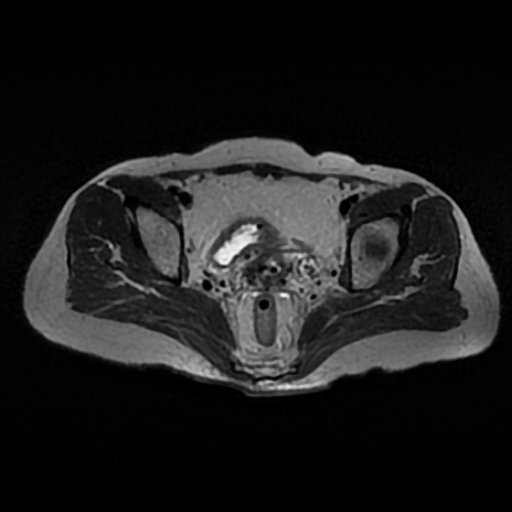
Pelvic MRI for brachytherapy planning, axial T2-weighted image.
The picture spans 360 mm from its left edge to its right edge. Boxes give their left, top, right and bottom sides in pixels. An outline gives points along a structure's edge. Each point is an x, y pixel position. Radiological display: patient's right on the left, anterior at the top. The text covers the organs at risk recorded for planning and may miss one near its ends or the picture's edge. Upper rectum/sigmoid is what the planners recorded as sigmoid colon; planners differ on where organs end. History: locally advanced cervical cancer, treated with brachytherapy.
Level: about 2.5 cm above the center of the femoral heads.
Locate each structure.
Bladder: outline (241, 217) (260, 218) (270, 222) (285, 237) (285, 243) (251, 245) (226, 265) (217, 266) (210, 263) (207, 259) (207, 253) (211, 243) (224, 226).
The rectum lies at outline (260, 294) (272, 296) (276, 311) (276, 330) (269, 344) (260, 343) (254, 335) (254, 303).